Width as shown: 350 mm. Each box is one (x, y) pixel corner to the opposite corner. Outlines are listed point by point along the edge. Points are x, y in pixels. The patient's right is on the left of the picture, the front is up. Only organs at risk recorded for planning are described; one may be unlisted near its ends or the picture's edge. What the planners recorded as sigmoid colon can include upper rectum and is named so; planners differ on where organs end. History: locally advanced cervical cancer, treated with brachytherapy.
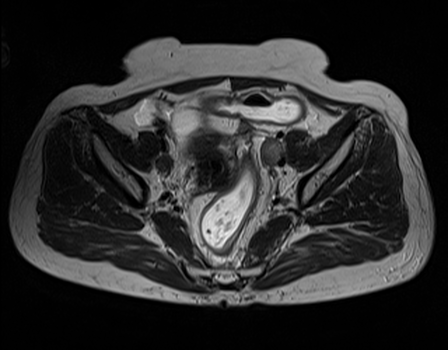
Pelvic MRI for brachytherapy planning, axial T2-weighted image, whole slice.
The slice passes about 5 cm above the center of the femoral heads. Organs at risk on this slice: the bladder and the upper rectum/sigmoid. The bladder is 23 x 26 mm in width and depth on this image. The upper rectum/sigmoid lies across the midline.
The bladder is seen at box (171, 105) to (199, 138).
The upper rectum/sigmoid occupies box (200, 154) to (258, 252).